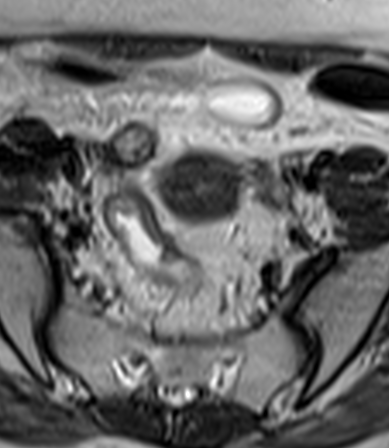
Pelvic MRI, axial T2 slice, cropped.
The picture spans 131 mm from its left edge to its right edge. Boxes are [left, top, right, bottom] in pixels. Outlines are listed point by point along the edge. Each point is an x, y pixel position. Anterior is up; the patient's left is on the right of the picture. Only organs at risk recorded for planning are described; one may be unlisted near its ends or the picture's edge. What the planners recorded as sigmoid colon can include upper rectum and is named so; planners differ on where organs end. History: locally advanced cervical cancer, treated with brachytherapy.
The upper rectum/sigmoid is seen to the patient's right of the midline.
The upper rectum/sigmoid occupies outline 125,190 135,190 146,201 159,228 183,252 183,283 159,283 125,256 108,225 108,201.